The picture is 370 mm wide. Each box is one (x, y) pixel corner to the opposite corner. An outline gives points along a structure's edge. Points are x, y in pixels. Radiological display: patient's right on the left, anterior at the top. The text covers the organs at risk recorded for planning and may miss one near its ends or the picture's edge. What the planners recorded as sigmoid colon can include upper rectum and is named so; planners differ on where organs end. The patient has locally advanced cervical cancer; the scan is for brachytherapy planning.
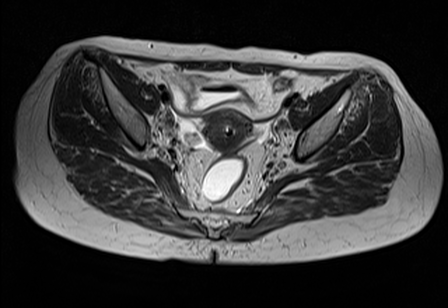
Pelvic MRI, T2-weighted axial section.
The slice passes about 4.5 cm cranial to the center of the femoral heads. The rectum is 37 x 38 mm in width and depth here.
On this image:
- Rectum: box (202, 155) to (245, 201)